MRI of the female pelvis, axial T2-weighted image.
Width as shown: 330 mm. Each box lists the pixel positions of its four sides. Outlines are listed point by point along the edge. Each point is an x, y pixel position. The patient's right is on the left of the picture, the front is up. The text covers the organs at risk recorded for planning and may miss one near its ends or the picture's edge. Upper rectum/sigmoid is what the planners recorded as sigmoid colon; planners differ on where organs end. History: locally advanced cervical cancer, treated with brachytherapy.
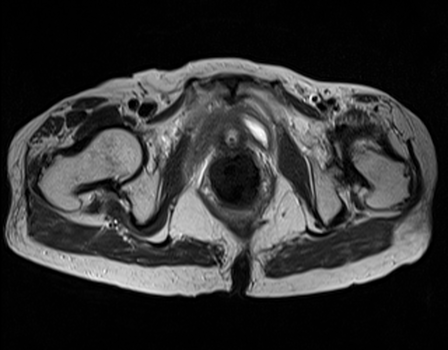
This image is taken about 2 cm caudal to the center of the femoral heads.
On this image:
- Urinary bladder: outline (242, 107) (255, 112) (269, 129) (269, 144) (265, 149) (262, 149) (255, 142) (249, 132) (237, 118) (237, 115)
- Rectum: outline (221, 206) (226, 206) (231, 212) (240, 212) (241, 210) (247, 210) (251, 207) (254, 207) (256, 210) (256, 213) (248, 220) (245, 220) (244, 221) (235, 221) (228, 219) (219, 210)